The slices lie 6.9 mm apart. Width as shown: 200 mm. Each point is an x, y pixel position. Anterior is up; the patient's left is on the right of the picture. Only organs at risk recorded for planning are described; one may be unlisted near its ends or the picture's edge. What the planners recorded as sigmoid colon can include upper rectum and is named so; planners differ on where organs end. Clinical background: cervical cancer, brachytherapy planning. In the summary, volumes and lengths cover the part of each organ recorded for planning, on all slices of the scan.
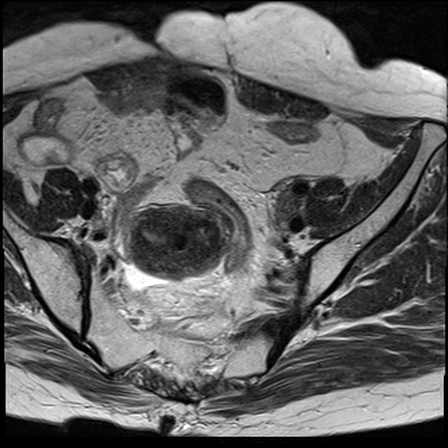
Pelvic MRI for brachytherapy planning: 12 axial T2 slices, superior to inferior.
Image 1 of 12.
The slice passes about 5.5 cm cranial to the center of the femoral heads. Points: upper rectum/sigmoid (200, 191).
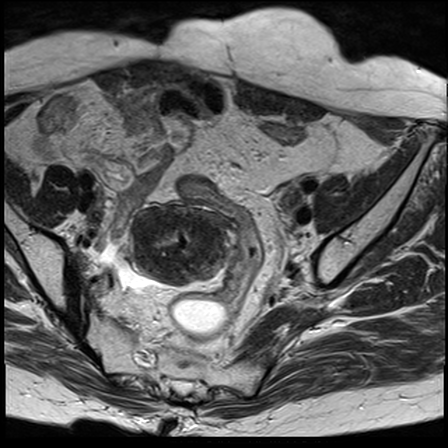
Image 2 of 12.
Level: about 5 cm cranial to the center of the femoral heads. Points: upper rectum/sigmoid (213, 311). The upper rectum/sigmoid lies across the midline.
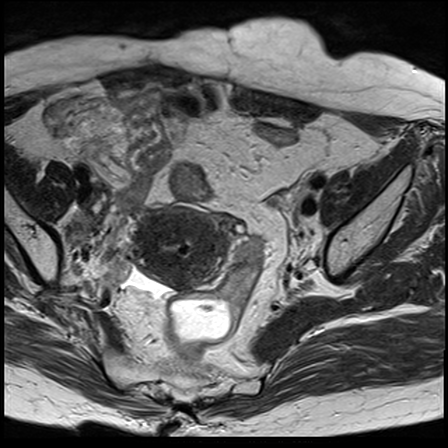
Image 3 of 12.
The slice passes about 4 cm above the center of the femoral heads. Points: upper rectum/sigmoid (195, 322). The upper rectum/sigmoid lies across the midline.
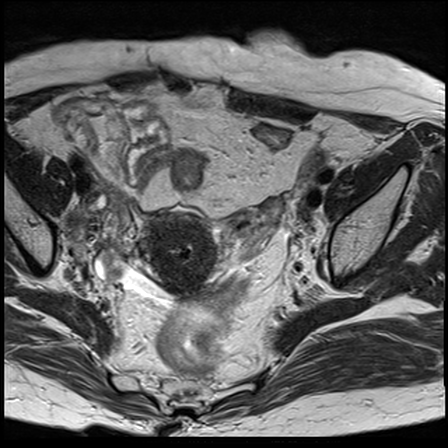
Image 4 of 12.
This image is taken about 3.5 cm cranial to the center of the femoral heads. Points: upper rectum/sigmoid (191, 339). The upper rectum/sigmoid is seen across the midline.
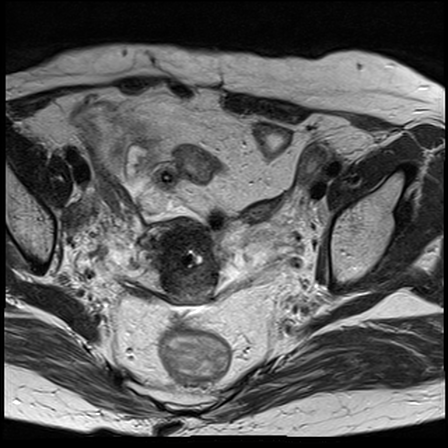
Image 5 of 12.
Level: about 3 cm above the center of the femoral heads. Points: bladder (164, 177), rectum (192, 356).
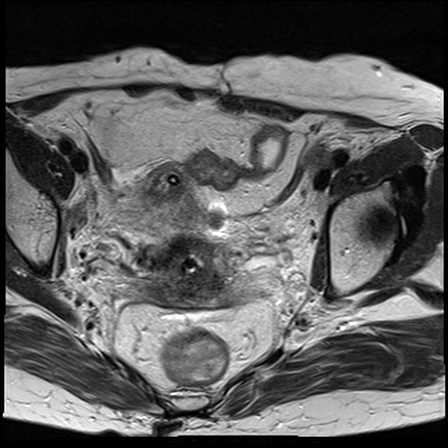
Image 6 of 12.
This image is taken about 2 cm above the center of the femoral heads. Points: bladder (170, 184), rectum (196, 356).
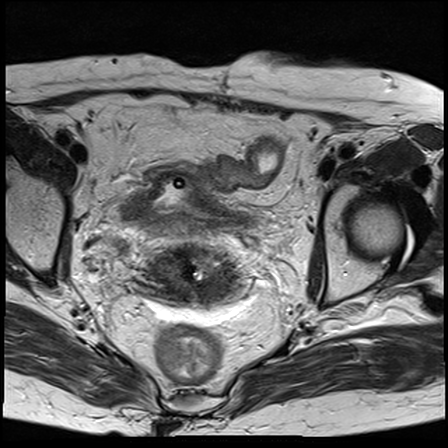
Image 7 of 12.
Level: about 1.5 cm cranial to the center of the femoral heads. Points: bladder (178, 196), rectum (182, 353), left femoral head (377, 227). A gap of 42 mm separates the bladder from the rectum on this image.
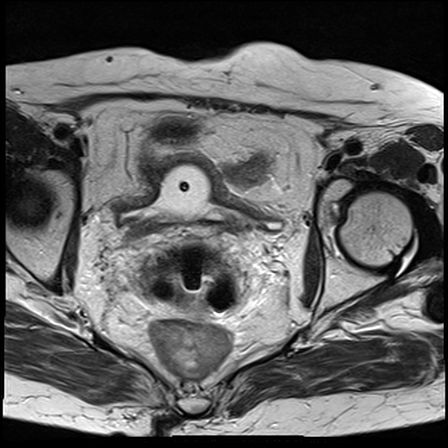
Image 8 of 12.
This image is taken about 0.5 cm cranial to the center of the femoral heads. Points: bladder (177, 181), rectum (195, 350), left femoral head (377, 227). The bladder measures 7.7 x 5.9 cm (width x depth).
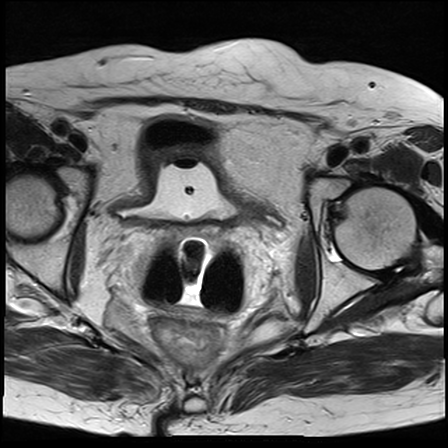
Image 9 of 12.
Level: near the widest part of the femoral heads. Points: bladder (181, 178), rectum (193, 343), right femoral head (27, 203), left femoral head (378, 226). The bladder is 7.9 x 5.0 cm in width and depth on this image. The bladder and the rectum lie 41 mm apart at their closest.
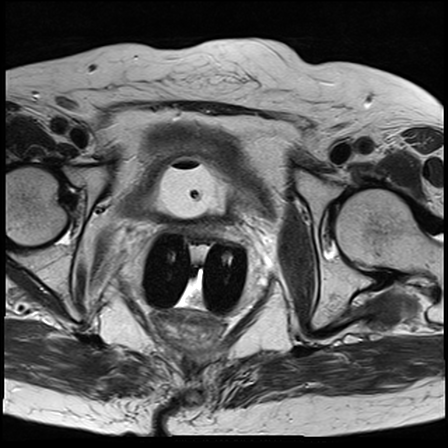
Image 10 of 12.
The slice passes about 0.5 cm below the center of the femoral heads. Points: bladder (196, 172), rectum (192, 333), right femoral head (30, 213). The bladder measures 7.2 x 4.5 cm (width x depth).
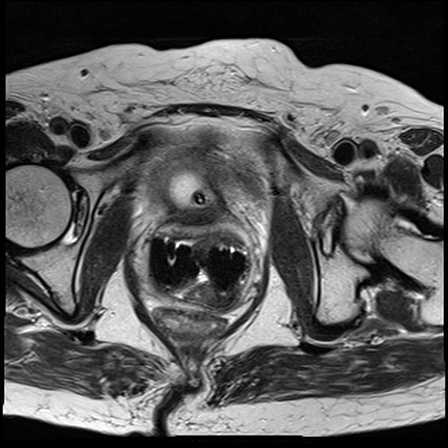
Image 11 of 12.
This image is taken about 1.5 cm below the center of the femoral heads. Points: bladder (185, 181), rectum (192, 324).
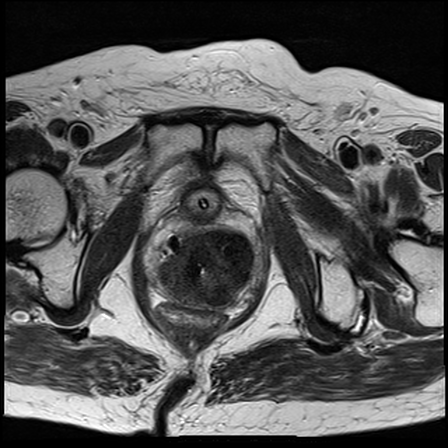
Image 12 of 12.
Level: about 2 cm below the center of the femoral heads. Points: rectum (178, 315).
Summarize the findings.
Bladder, as recorded: about 64 mL, 4.8 cm tall. Rectum, recorded part: about 31 mL over 5.9 cm. The recorded part of the upper rectum/sigmoid is 2.8 cm tall, about 27 mL. The rectum is deepest on image 8 (28 mm front to back). The femoral heads are widest near image 9.